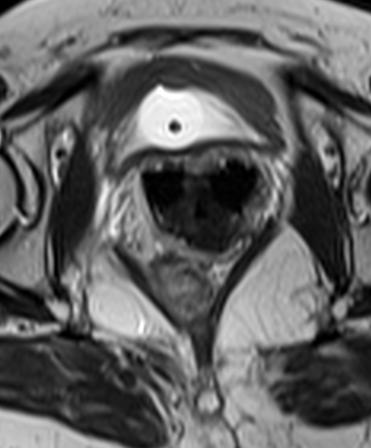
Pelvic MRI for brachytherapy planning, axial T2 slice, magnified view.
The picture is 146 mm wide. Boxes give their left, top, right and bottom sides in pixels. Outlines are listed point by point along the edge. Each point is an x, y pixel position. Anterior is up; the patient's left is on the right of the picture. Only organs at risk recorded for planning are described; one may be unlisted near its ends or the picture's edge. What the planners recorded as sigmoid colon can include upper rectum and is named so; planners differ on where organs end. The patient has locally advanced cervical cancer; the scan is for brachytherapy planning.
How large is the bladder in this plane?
The bladder is 71 x 46 mm in width and depth on this image.
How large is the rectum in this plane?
The rectum is 30 x 28 mm in width and depth here.
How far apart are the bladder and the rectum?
A gap of 36 mm separates the bladder from the rectum on this image.
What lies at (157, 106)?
Bladder.
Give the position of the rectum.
Box left=137, top=255, right=212, bottom=324.